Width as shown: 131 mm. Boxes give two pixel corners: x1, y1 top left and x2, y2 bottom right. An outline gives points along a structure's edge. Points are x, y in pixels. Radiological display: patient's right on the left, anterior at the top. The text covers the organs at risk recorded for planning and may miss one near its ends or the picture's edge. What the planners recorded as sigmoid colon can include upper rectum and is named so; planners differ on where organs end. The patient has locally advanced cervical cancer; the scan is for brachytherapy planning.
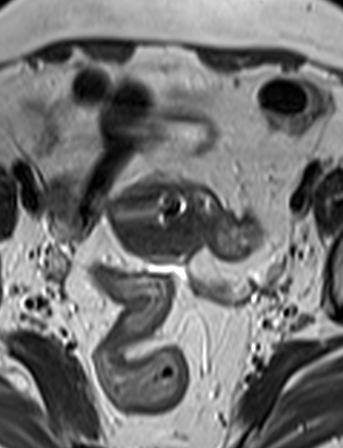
Pelvic MRI for brachytherapy planning, axial T2 slice, close-up.
Organs at risk on this image: the upper rectum/sigmoid.
The upper rectum/sigmoid occupies box x1=89 y1=261 x2=185 y2=417.